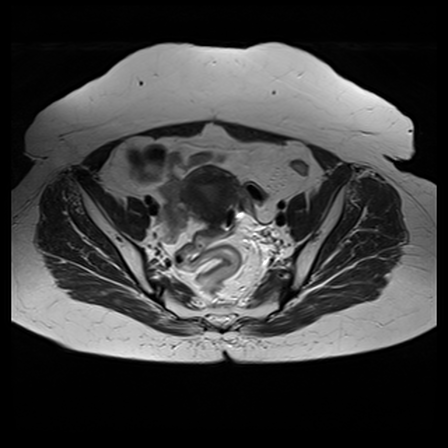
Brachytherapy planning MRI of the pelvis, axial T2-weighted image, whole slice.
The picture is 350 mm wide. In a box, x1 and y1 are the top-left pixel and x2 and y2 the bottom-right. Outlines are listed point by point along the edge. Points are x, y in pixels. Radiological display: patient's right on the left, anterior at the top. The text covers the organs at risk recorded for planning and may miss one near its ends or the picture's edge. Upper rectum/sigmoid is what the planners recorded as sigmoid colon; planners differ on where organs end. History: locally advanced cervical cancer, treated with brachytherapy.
The slice passes about 6 cm above the center of the femoral heads. This slice includes the upper rectum/sigmoid. The upper rectum/sigmoid is seen across the midline.
[{"name": "upper rectum/sigmoid", "at": "box x1=176 y1=232 x2=238 y2=292"}]